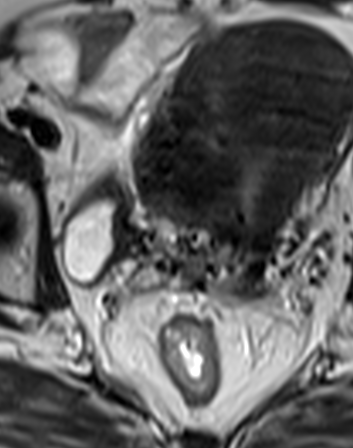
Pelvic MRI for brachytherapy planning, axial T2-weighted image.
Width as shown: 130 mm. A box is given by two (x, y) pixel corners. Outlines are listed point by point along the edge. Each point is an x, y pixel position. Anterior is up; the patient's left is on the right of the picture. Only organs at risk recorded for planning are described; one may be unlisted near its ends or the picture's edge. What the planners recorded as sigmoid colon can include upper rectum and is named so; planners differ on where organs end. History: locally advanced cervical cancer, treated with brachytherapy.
Organs at risk on this image: the urinary bladder and the rectum.
The urinary bladder occupies box (58, 170)-(155, 285).
The rectum lies at box (163, 313)-(217, 407).